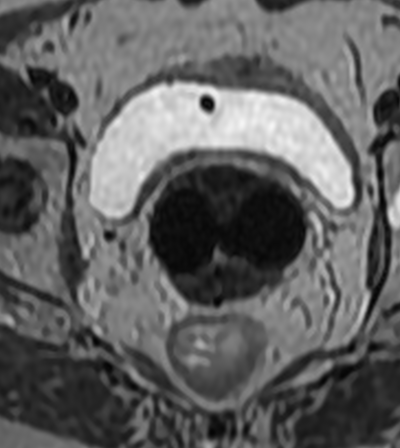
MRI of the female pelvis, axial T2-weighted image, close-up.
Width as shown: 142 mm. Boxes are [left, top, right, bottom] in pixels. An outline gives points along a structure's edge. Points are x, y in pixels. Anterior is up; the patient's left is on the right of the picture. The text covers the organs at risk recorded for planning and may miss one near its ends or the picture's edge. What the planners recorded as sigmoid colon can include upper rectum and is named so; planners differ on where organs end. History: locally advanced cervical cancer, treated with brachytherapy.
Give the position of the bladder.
Outline 223,58 271,60 332,117 357,154 361,203 350,214 332,207 286,163 240,150 168,161 121,218 104,218 91,205 86,154 104,115 139,84.
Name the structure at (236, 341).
Rectum.
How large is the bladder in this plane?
The bladder measures 98 x 58 mm (width x depth).
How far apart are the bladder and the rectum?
The bladder and the rectum lie 42 mm apart at their closest.
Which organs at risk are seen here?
Organs at risk on this image: the bladder and the rectum.